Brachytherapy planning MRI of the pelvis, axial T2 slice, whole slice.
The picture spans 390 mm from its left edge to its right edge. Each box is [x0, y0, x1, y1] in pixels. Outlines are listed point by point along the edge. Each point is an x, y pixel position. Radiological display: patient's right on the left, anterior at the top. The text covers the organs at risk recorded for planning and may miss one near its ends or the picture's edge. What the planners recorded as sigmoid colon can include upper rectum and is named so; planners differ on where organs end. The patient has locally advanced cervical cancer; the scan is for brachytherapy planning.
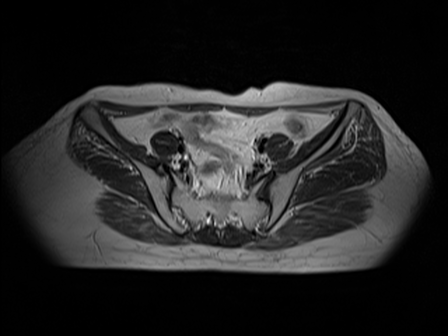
This image is taken about 8 cm cranial to the center of the femoral heads. Organs at risk on this image: the upper rectum/sigmoid colon. The upper rectum/sigmoid colon is seen to the patient's right of the midline.
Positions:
- Upper rectum/sigmoid colon: outline 205,116 209,116 214,121 217,126 214,129 198,128 193,133 196,137 219,146 230,156 231,168 228,171 223,168 223,163 220,158 209,151 192,146 184,136 184,129 193,118